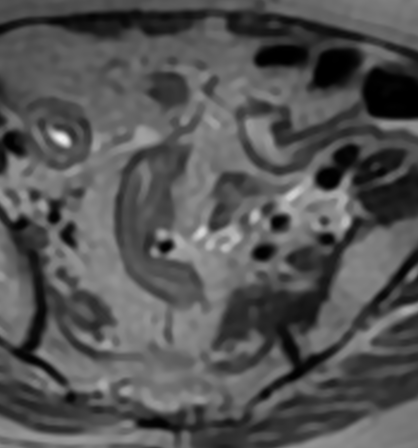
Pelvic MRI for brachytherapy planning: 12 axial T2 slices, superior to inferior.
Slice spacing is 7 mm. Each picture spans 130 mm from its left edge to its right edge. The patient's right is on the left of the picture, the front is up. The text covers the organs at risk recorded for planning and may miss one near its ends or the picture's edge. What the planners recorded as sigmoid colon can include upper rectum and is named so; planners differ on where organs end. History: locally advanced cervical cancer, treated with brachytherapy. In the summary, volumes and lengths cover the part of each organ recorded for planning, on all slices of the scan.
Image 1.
Organs at risk on this slice: the upper rectum/sigmoid.
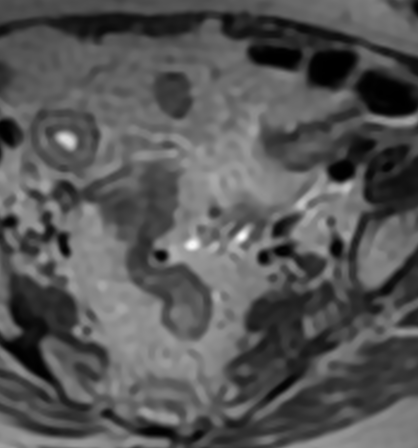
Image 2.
Organs at risk on this slice: the upper rectum/sigmoid.
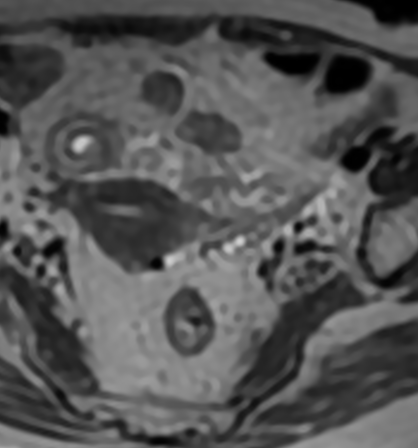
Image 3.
Organs at risk on this image: the rectum.
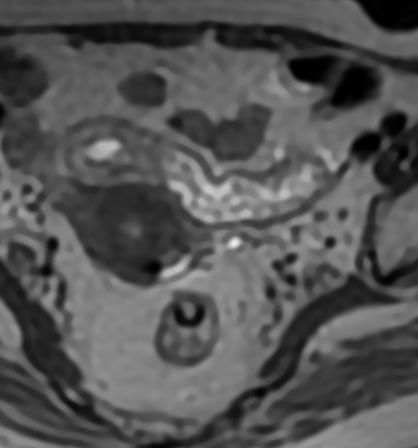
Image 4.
Organs at risk on this image: the rectum. The rectum measures 19 x 22 mm (width x depth).
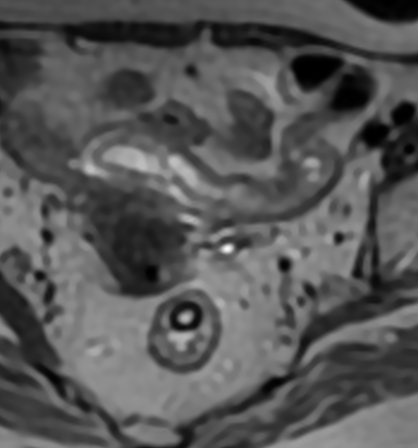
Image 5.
Organs at risk on this image: the urinary bladder and the rectum.
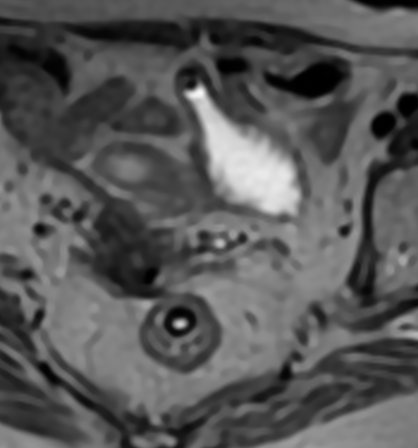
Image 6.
Organs at risk on this image: the urinary bladder and the rectum.
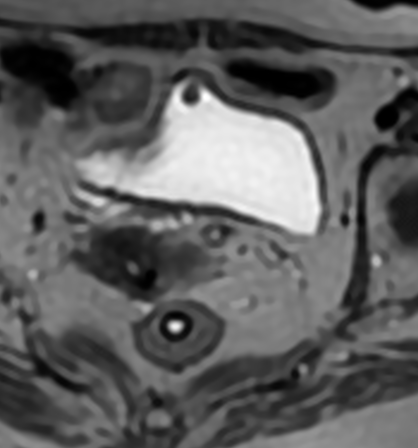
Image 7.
Organs at risk on this image: the urinary bladder and the rectum. The urinary bladder and the rectum lie 28 mm apart at their closest.
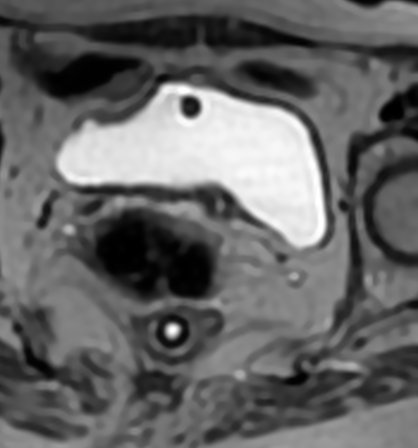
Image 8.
This slice includes the urinary bladder and the rectum. The urinary bladder measures 87 x 57 mm (width x depth).
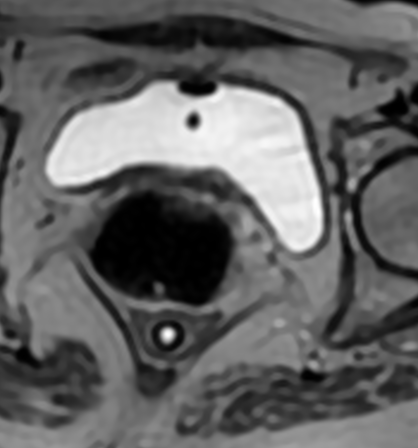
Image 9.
Organs at risk on this slice: the urinary bladder and the rectum. The urinary bladder and the rectum lie 29 mm apart at their closest.
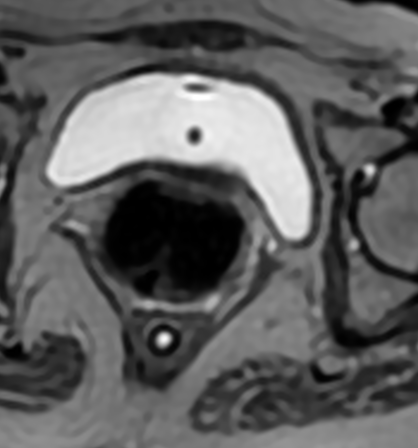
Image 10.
Organs at risk on this slice: the urinary bladder and the rectum. The urinary bladder measures 88 x 57 mm (width x depth).
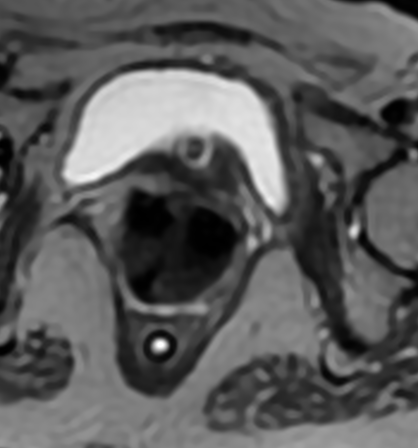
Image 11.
This slice includes the urinary bladder and the rectum. The urinary bladder measures 73 x 50 mm (width x depth).
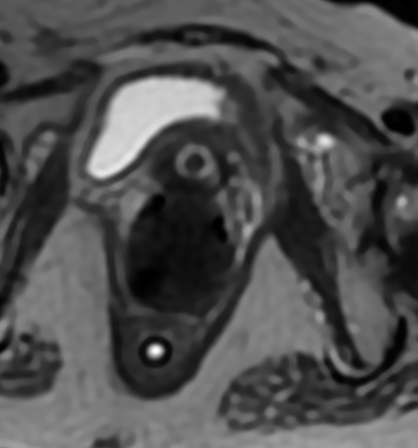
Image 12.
Organs at risk on this slice: the urinary bladder and the rectum. The urinary bladder and the rectum lie 45 mm apart at their closest.
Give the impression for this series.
The urinary bladder takes up about 108 mL and is 5.6 cm tall as recorded. Rectum, recorded part: about 24 mL over 7.0 cm. The recorded part of the upper rectum/sigmoid is 1.4 cm tall, about 10 mL. The rectum is deepest on image 5 (26 mm front to back).